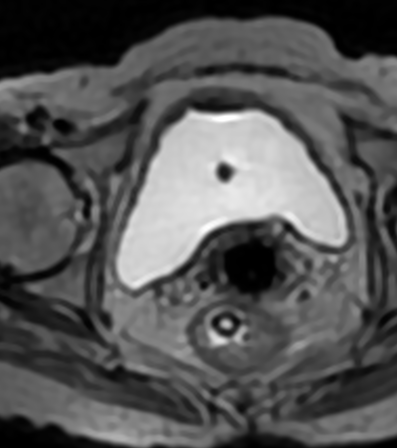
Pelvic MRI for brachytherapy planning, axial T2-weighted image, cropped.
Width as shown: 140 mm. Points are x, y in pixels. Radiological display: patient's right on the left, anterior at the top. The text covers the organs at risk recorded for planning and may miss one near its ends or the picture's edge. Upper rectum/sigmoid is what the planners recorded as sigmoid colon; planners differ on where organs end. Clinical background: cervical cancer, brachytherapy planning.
Organs at risk on this image: the bladder and the rectum. The bladder is 8.5 x 7.4 cm in width and depth on this image.
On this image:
- Bladder: (202, 171)
- Rectum: (229, 337)